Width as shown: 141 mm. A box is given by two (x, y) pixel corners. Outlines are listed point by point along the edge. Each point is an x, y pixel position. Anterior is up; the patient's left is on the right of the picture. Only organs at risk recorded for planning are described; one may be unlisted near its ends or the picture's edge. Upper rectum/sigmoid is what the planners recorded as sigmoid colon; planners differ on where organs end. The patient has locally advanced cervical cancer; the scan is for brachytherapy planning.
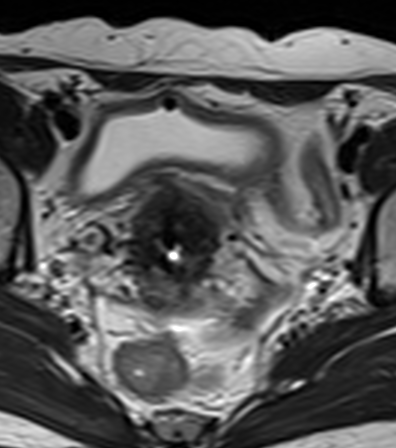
MRI of the female pelvis, axial T2-weighted image.
The rectum is 2.5 x 2.2 cm in width and depth here.
[{"name": "bladder", "at": "box (69, 92)-(279, 208)"}, {"name": "rectum", "at": "box (116, 334)-(187, 395)"}]